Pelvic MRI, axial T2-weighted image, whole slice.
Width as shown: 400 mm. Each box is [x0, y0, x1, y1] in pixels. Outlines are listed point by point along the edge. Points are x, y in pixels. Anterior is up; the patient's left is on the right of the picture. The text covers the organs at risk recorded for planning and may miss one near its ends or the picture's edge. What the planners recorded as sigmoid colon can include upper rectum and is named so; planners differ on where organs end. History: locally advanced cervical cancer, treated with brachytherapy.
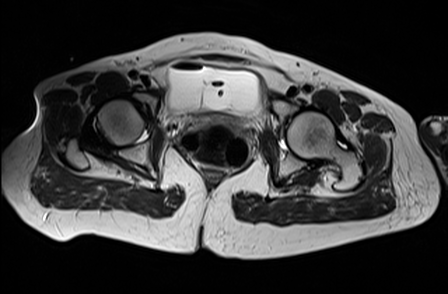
The slice passes about 1 cm below the center of the femoral heads. The urinary bladder is 9.0 x 5.2 cm in width and depth on this image. The rectum is 1.8 x 1.4 cm in width and depth here. The urinary bladder and the rectum lie 49 mm apart at their closest.
[{"name": "urinary bladder", "at": "outline 181,60 213,63 259,73 265,81 262,109 249,118 217,111 170,109 165,104 167,70 170,65"}, {"name": "rectum", "at": "outline 207,168 212,168 213,170 214,168 217,168 220,170 221,172 221,177 220,179 216,182 210,182 207,181 203,175 205,170"}, {"name": "right femoral head", "at": "outline 114,101 130,102 146,119 144,129 128,144 114,144 98,132 98,112 104,105"}]